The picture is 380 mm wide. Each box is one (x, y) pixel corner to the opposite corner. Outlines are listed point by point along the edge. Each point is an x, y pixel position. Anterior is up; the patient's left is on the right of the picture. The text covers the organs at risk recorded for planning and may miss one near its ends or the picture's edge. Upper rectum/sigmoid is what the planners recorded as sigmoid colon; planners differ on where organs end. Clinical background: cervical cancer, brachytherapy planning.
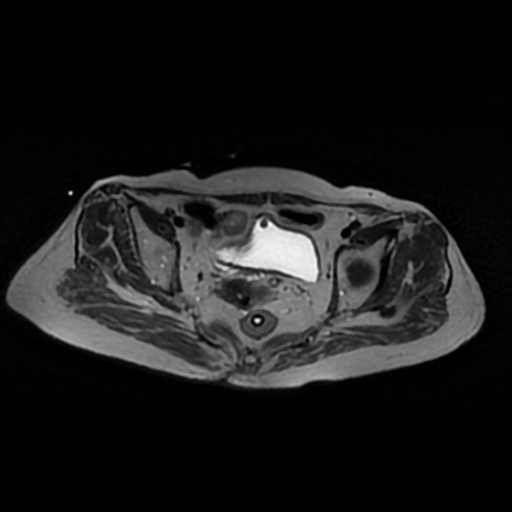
Pelvic MRI for brachytherapy planning, T2-weighted axial section, whole slice.
This image is taken about 2 cm cranial to the center of the femoral heads. The rectum is 27 x 22 mm in width and depth here.
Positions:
- Bladder: outline 260,212 267,212 278,223 298,228 314,238 318,250 316,281 239,267 214,259 215,248 242,238 251,219
- Rectum: outline 260,309 272,313 276,322 269,333 259,338 252,338 242,331 240,321 248,312